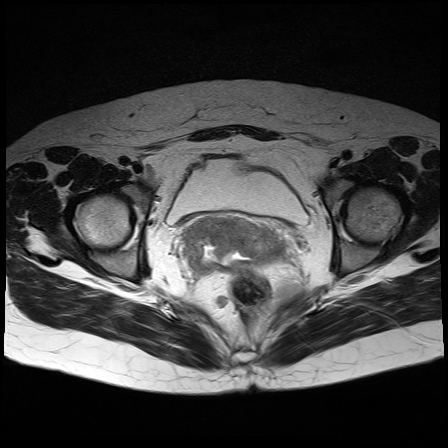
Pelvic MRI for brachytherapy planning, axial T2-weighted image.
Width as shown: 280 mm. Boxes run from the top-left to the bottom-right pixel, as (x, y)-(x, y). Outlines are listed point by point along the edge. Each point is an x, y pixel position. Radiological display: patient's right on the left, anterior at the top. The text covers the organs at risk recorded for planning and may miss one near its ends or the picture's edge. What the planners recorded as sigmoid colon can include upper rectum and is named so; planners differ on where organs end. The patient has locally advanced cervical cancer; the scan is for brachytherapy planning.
Level: about 1 cm cranial to the center of the femoral heads. This slice includes the bladder, the rectum and both femoral heads. The bladder measures 9.2 x 4.8 cm (width x depth). The rectum measures 2.4 x 3.1 cm (width x depth). A gap of 36 mm separates the bladder from the rectum on this image.
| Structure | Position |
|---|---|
| bladder | box (164, 152)-(310, 227) |
| rectum | box (232, 273)-(270, 321) |
| right femoral head | box (78, 196)-(130, 245) |
| left femoral head | box (345, 188)-(400, 241) |